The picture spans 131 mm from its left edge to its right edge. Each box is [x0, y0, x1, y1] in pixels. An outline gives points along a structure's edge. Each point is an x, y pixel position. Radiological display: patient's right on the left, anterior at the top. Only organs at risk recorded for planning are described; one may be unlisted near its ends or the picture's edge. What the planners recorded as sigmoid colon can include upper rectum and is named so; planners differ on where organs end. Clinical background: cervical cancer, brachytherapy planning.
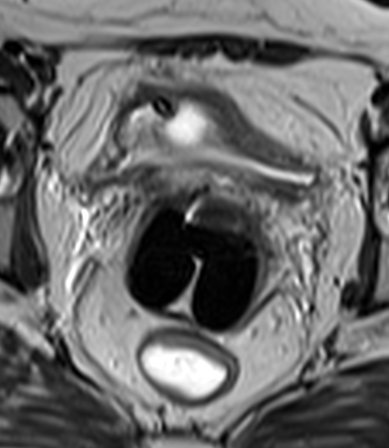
Pelvic MRI, axial T2-weighted image, close-up.
This slice includes the bladder and the rectum. The rectum is 31 x 24 mm in width and depth here.
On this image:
- Bladder: outline 142,84 214,91 314,166 317,183 304,197 276,197 211,166 142,166 91,183 91,156 115,111
- Rectum: outline 159,331 183,331 221,345 232,355 232,383 221,393 201,400 170,397 142,369 142,345 149,335